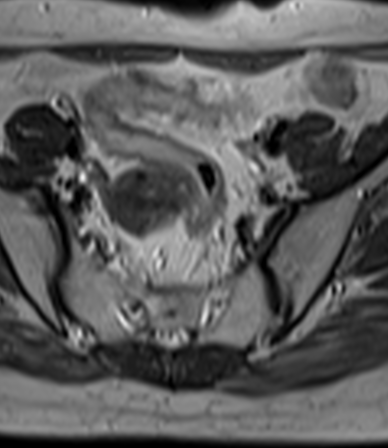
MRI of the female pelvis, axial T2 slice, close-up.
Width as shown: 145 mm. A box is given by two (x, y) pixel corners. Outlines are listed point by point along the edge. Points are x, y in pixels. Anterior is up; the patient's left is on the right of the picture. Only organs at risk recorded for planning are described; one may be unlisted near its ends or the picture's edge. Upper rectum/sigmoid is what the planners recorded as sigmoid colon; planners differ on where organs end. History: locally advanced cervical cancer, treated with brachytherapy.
Organs at risk on this slice: the upper rectum/sigmoid colon.
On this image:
- Upper rectum/sigmoid colon: outline (122, 76) (138, 76) (219, 109) (213, 122) (183, 118) (135, 99) (118, 99) (112, 109) (122, 128) (190, 148) (209, 161) (219, 174) (219, 200) (203, 229) (187, 222) (200, 190) (187, 170) (109, 148) (99, 138) (89, 102) (105, 79)